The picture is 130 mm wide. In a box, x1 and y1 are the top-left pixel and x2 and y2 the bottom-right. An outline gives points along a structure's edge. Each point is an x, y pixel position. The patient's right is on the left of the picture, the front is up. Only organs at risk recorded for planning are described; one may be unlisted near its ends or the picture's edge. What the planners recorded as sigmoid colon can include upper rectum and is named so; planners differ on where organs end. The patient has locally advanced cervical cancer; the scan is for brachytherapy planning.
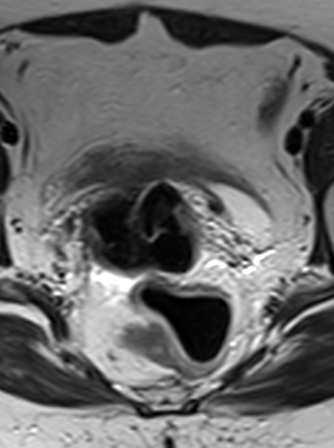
Pelvic MRI for brachytherapy planning, axial T2-weighted image, magnified view.
This slice includes the urinary bladder and the rectum. The urinary bladder measures 8.3 x 3.9 cm (width x depth).
Urinary bladder: outline 105,150 167,153 184,161 192,158 206,164 212,172 240,186 265,209 271,220 271,243 265,248 257,248 231,229 220,203 206,189 170,175 116,175 82,184 77,189 60,189 60,184 88,153.
The rectum occupies box x1=121 y1=273 x2=235 y2=378.